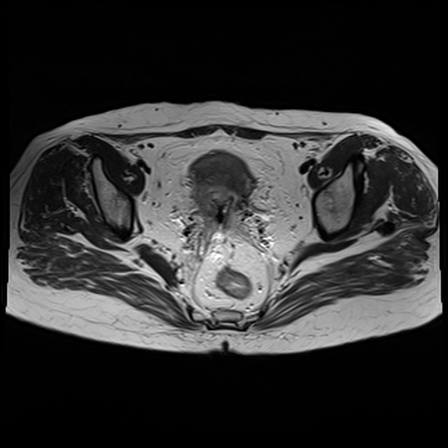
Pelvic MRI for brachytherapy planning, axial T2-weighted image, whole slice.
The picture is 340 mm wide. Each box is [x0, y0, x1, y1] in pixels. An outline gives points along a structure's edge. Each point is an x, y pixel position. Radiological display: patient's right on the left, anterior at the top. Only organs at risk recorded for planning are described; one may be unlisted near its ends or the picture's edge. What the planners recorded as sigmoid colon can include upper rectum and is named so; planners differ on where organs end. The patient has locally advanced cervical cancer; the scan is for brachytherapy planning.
Level: about 2.5 cm above the center of the femoral heads. Organs at risk on this image: the rectum. The rectum measures 28 x 24 mm (width x depth).
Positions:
- Rectum: box [216, 266, 251, 297]